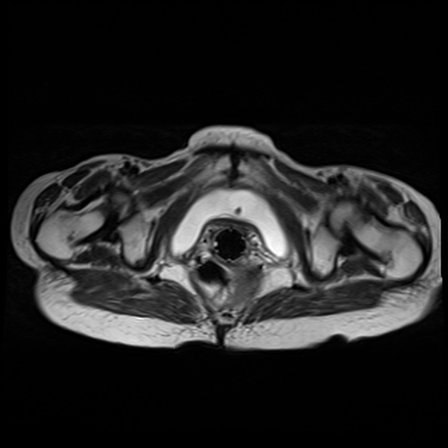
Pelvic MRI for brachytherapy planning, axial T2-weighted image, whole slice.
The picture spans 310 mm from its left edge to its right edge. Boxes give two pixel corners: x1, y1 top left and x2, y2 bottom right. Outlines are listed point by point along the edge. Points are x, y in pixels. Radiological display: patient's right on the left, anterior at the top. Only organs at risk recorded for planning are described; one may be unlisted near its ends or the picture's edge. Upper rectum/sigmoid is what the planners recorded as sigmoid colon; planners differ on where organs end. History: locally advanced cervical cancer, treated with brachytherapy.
The slice passes about 2 cm below the center of the femoral heads. Organs at risk on this slice: the urinary bladder and the rectum. The urinary bladder is 9.0 x 5.5 cm in width and depth on this image. The rectum measures 5.3 x 3.6 cm (width x depth).
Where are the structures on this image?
The urinary bladder lies at outline 221,182 247,186 282,199 291,207 296,217 296,235 289,256 272,255 252,226 235,220 207,223 202,227 186,259 175,261 170,256 167,235 172,224 193,198.
The rectum lies at outline 198,254 207,254 234,268 263,265 265,272 258,290 233,304 212,304 203,300 189,282 189,265.